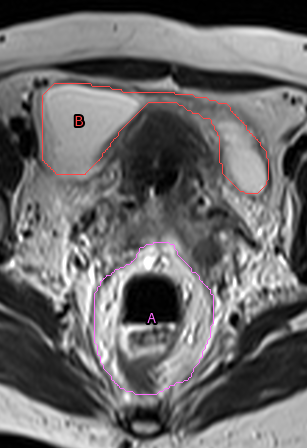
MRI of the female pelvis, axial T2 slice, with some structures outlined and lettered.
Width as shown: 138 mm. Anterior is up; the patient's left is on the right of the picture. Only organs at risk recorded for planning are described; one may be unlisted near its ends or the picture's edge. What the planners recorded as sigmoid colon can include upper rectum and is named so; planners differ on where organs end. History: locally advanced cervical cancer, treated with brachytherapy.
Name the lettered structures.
A: upper rectum/sigmoid colon
B: bladder
The bladder measures 102 x 50 mm (width x depth). The upper rectum/sigmoid colon is seen across the midline.